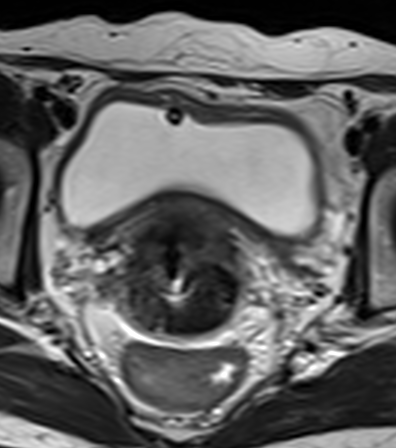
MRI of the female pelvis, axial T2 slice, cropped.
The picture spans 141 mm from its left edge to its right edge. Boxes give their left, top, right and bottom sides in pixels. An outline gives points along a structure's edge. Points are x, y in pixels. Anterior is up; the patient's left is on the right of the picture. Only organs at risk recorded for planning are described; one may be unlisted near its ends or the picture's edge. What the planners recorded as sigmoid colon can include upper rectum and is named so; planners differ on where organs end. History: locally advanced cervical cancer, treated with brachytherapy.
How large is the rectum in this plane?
The rectum is 46 x 26 mm in width and depth here.
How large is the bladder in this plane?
The urinary bladder is 99 x 56 mm in width and depth on this image.
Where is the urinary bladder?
Outline (114, 84) (296, 114) (323, 159) (326, 210) (320, 227) (308, 239) (290, 239) (222, 201) (168, 192) (96, 230) (64, 230) (52, 204) (55, 171) (93, 99).
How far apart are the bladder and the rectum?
The urinary bladder and the rectum lie 42 mm apart at their closest.
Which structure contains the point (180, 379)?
Rectum.